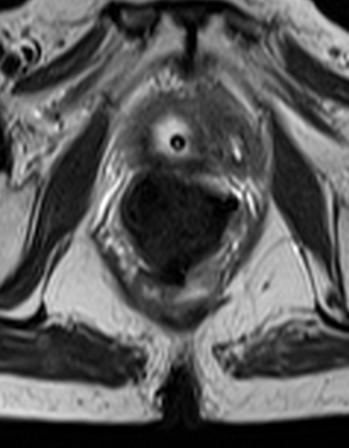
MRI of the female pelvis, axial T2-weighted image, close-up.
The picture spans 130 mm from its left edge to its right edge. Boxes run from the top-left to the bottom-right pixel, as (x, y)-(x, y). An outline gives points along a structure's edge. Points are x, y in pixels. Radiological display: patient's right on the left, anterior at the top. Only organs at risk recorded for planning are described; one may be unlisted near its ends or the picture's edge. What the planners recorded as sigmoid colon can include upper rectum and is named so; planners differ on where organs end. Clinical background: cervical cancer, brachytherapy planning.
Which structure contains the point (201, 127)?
Urinary bladder.
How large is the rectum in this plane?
The rectum measures 33 x 18 mm (width x depth).
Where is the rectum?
Box (135, 273)-(222, 319).
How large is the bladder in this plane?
The urinary bladder is 48 x 32 mm in width and depth on this image.
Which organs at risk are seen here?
This slice includes the urinary bladder and the rectum.